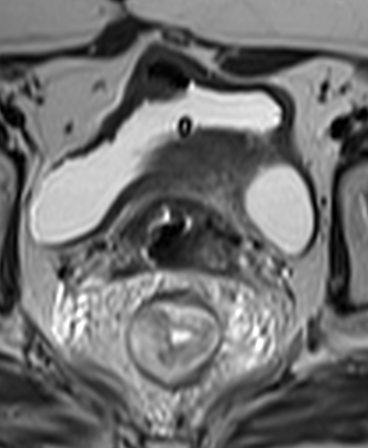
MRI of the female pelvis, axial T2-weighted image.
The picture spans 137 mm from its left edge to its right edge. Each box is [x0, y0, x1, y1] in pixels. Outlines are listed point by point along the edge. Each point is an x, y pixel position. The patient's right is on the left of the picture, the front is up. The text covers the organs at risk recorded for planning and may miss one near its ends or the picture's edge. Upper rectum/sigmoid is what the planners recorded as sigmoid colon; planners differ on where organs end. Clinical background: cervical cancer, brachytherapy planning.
A gap of 33 mm separates the urinary bladder from the rectum on this image.
[{"name": "urinary bladder", "at": "box [28, 42, 320, 260]"}, {"name": "rectum", "at": "box [127, 289, 221, 387]"}]